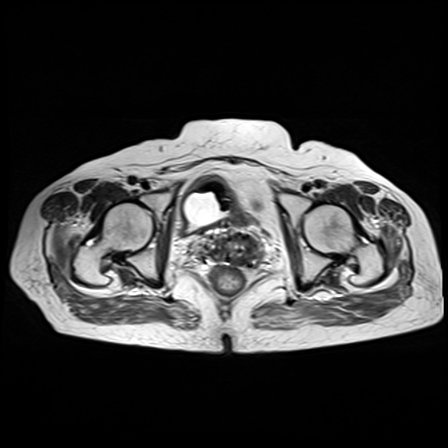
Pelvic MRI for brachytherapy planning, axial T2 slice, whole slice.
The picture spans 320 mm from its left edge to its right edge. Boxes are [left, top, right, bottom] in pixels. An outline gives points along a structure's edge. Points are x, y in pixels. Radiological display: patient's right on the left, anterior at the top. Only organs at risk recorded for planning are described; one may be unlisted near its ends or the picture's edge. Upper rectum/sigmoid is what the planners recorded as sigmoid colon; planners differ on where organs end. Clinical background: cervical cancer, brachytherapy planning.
The slice passes near the center of the femoral heads. This slice includes the bladder and the rectum. The rectum is 26 x 23 mm in width and depth here. A gap of 26 mm separates the bladder from the rectum on this image.
Bladder: outline 202,175 220,177 233,192 237,207 255,221 241,226 219,223 198,234 184,237 181,234 184,228 179,214 181,200 188,186.
Rectum: outline 217,265 220,266 221,265 233,266 235,268 244,277 244,283 242,286 237,291 233,293 230,296 223,296 220,294 214,289 209,280 209,272.